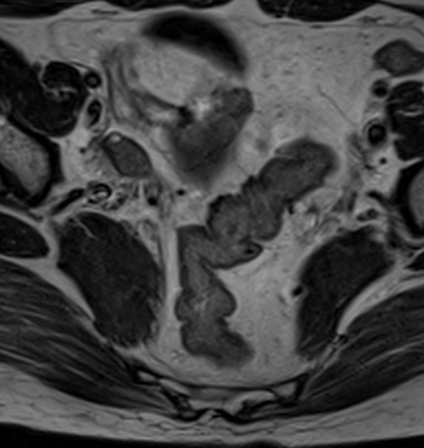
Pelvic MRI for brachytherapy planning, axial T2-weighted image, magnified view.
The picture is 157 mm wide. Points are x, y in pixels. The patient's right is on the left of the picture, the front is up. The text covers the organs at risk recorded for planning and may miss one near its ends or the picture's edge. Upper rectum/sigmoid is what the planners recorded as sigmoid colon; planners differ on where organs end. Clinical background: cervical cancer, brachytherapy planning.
This slice includes the upper rectum/sigmoid colon. The upper rectum/sigmoid colon lies across the midline.
The upper rectum/sigmoid colon lies at (213, 244).